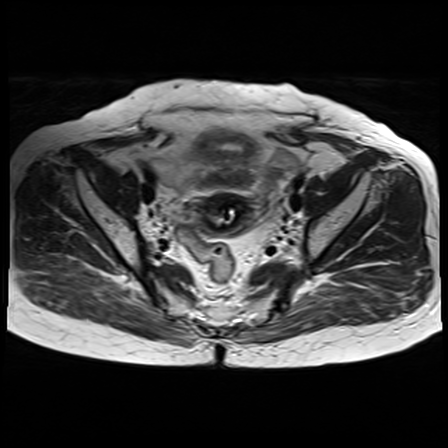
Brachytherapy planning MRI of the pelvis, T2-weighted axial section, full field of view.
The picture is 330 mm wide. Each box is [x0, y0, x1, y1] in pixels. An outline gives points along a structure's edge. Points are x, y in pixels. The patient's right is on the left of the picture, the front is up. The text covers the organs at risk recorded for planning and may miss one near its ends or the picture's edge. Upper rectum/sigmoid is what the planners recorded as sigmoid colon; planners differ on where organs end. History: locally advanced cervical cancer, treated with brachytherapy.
This image is taken about 5 cm above the center of the femoral heads. The bladder appears as two separate parts on this slice.
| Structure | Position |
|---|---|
| bladder (part 1) | box [183, 129, 258, 163] |
| bladder (part 2) | box [190, 167, 254, 191] |
| upper rectum/sigmoid colon | outline 181,224 192,226 207,242 221,242 227,247 233,259 233,276 230,280 217,283 209,277 209,262 202,262 195,258 178,238 177,228 |